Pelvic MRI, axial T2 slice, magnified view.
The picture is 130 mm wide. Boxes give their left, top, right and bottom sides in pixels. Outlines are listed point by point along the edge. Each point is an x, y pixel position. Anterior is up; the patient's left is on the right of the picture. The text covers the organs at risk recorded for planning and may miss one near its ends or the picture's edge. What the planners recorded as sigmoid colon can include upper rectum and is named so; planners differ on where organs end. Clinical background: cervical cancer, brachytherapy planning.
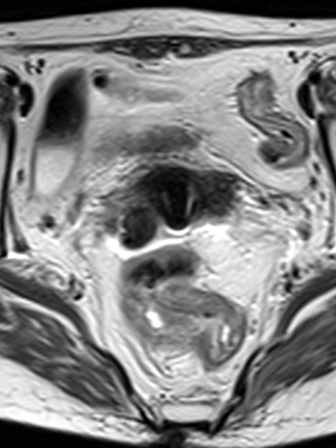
Organs at risk on this slice: the urinary bladder and the rectum. The urinary bladder measures 37 x 18 mm (width x depth).
[{"name": "urinary bladder", "at": "outline (95, 61) (107, 61) (112, 66) (124, 69) (134, 78) (141, 81) (175, 86) (183, 95) (178, 100) (158, 100) (156, 103) (144, 103) (141, 105) (127, 105) (120, 98) (98, 88) (91, 81) (91, 66)"}, {"name": "rectum", "at": "outline (163, 246) (190, 251) (202, 263) (195, 287) (229, 297) (246, 316) (241, 343) (217, 365) (207, 365) (188, 343) (171, 345) (154, 338) (120, 304) (124, 265)"}]